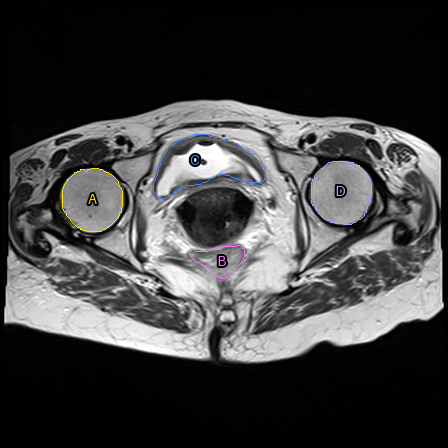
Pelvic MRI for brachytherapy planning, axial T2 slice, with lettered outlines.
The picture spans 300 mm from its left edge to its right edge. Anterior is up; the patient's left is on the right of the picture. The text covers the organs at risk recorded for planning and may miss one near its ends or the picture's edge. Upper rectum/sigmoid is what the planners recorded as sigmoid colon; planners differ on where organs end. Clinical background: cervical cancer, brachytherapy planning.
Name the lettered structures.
A: right femoral head
B: rectum
C: urinary bladder
D: left femoral head
This image is taken near the center of the femoral heads. The urinary bladder measures 76 x 43 mm (width x depth). The rectum is 38 x 22 mm in width and depth here. A gap of 39 mm separates the urinary bladder from the rectum on this image.